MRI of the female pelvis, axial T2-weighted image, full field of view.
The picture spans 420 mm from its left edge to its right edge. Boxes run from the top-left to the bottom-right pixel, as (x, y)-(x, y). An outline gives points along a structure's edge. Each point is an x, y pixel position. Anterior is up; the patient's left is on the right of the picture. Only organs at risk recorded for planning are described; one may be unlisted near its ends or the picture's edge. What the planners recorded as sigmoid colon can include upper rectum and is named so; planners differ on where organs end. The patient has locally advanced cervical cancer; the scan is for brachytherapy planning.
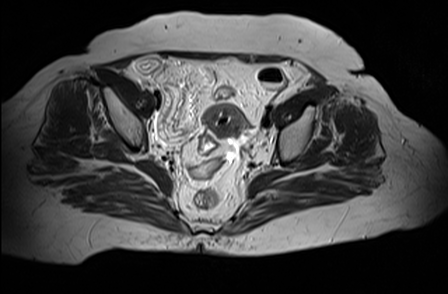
This image is taken about 4 cm cranial to the center of the femoral heads. The upper rectum/sigmoid colon appears as two separate parts on this slice.
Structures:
- Upper rectum/sigmoid colon (part 1): box (188, 157)-(223, 180)
- Upper rectum/sigmoid colon (part 2): box (195, 188)-(217, 209)